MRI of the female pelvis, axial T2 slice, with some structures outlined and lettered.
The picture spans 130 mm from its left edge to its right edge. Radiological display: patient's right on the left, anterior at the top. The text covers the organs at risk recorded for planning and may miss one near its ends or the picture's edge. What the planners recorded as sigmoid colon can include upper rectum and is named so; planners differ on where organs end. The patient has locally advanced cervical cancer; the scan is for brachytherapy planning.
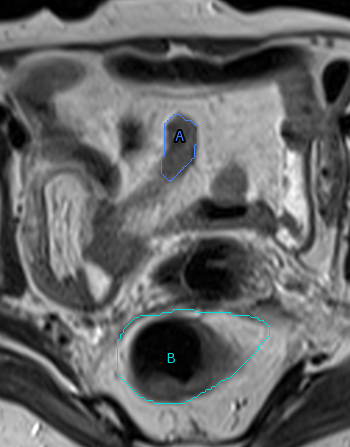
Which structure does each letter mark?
A: bladder
B: rectum